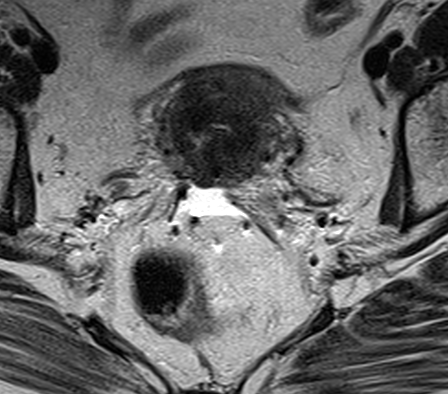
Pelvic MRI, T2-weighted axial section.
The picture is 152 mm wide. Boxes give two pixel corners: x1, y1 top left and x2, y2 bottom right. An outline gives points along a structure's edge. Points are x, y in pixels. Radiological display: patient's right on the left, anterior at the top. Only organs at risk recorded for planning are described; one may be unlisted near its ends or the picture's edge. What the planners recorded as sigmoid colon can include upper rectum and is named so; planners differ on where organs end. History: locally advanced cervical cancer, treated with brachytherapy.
The rectum is 27 x 32 mm in width and depth here.
The rectum is seen at box x1=129 y1=248 x2=207 y2=343.